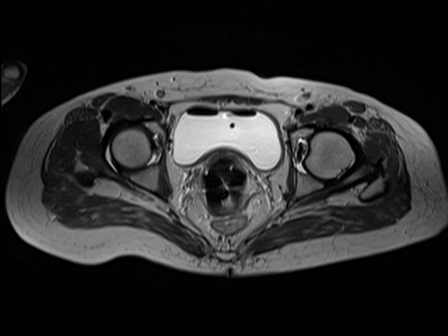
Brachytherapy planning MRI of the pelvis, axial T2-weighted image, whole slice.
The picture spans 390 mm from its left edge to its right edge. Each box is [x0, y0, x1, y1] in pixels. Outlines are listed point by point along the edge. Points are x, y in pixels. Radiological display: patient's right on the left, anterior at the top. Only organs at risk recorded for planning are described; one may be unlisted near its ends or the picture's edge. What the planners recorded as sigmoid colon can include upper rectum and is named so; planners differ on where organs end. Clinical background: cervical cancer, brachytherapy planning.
This image is taken about 0.5 cm above the center of the femoral heads. The rectum is 33 x 16 mm in width and depth here.
The urinary bladder occupies box [172, 104, 282, 171].
The rectum occupies box [211, 216, 248, 233].
The right femoral head is seen at box [113, 127, 152, 166].
The left femoral head occupies box [305, 132, 355, 178].